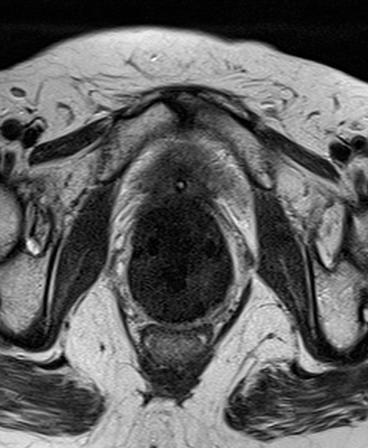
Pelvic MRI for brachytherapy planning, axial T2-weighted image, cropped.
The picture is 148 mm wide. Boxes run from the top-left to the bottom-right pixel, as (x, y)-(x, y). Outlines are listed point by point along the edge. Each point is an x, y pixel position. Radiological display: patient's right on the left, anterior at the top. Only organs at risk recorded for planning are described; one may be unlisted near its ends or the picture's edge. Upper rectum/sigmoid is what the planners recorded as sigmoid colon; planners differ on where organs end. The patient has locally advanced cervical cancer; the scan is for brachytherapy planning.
The rectum is 29 x 19 mm in width and depth here.
[{"name": "rectum", "at": "box (138, 325)-(210, 372)"}]